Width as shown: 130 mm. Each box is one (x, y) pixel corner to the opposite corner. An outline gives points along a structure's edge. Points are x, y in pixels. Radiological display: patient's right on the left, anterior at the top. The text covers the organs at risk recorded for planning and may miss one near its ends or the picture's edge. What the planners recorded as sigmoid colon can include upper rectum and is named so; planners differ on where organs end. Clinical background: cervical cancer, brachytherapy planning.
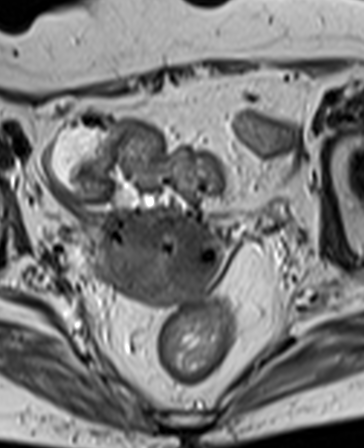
Pelvic MRI for brachytherapy planning, T2-weighted axial section.
Organs at risk on this image: the rectum. The rectum is 25 x 30 mm in width and depth here.
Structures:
- Rectum: box (162, 301) to (231, 384)